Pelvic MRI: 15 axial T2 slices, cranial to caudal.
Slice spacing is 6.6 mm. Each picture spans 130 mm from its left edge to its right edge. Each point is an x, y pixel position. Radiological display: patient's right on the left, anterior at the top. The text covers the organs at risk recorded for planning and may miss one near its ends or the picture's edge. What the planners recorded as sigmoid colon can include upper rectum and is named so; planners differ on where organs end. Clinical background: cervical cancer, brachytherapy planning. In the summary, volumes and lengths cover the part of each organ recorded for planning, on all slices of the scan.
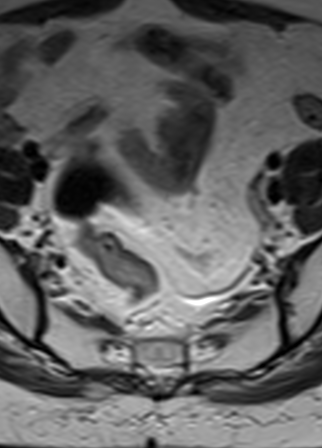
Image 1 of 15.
Points: upper rectum/sigmoid colon (117, 264). The upper rectum/sigmoid colon is seen to the patient's right of the midline.
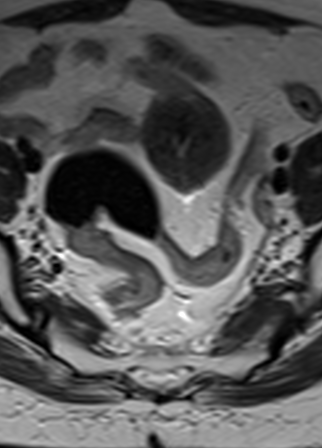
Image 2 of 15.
Points: upper rectum/sigmoid colon (146, 283). The upper rectum/sigmoid colon lies to the patient's right of the midline.
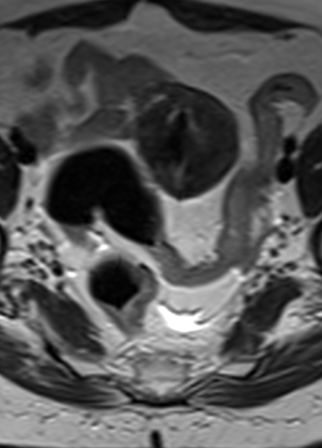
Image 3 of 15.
Points: upper rectum/sigmoid colon (122, 290). The upper rectum/sigmoid colon is seen to the patient's right of the midline.
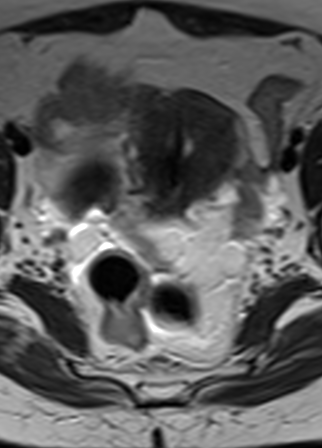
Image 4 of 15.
Points: upper rectum/sigmoid colon (135, 301). The upper rectum/sigmoid colon is seen across the midline.
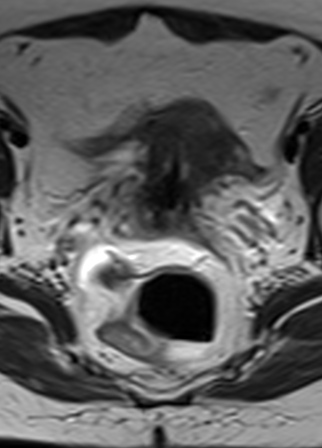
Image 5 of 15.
Points: upper rectum/sigmoid colon (154, 314). The upper rectum/sigmoid colon lies across the midline.
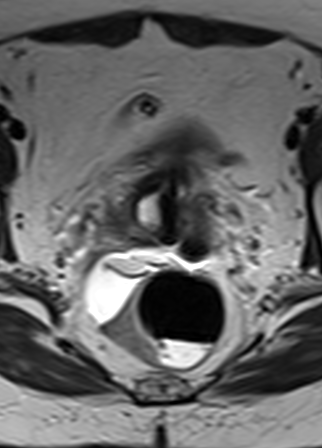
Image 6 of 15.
Points: urinary bladder (146, 106), rectum (172, 319). The urinary bladder is 1.9 x 1.5 cm in width and depth on this image. The rectum is 5.1 x 4.1 cm in width and depth here.
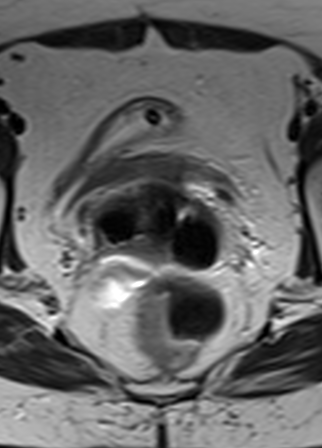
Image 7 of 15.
Points: urinary bladder (98, 164), rectum (177, 312).
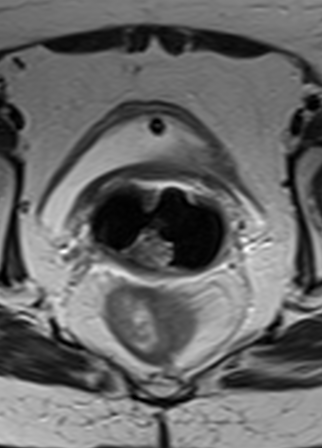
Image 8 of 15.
Points: urinary bladder (140, 130), rectum (151, 322). The urinary bladder is 9.2 x 5.7 cm in width and depth on this image. The rectum measures 3.6 x 3.3 cm (width x depth).
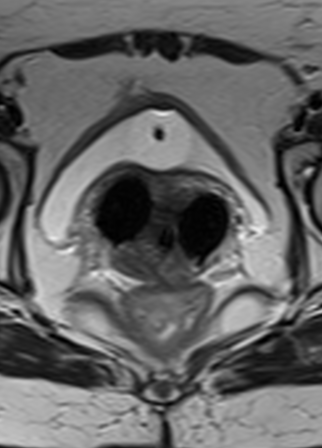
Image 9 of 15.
Points: urinary bladder (156, 130), rectum (164, 314). The urinary bladder and the rectum lie 29 mm apart at their closest.
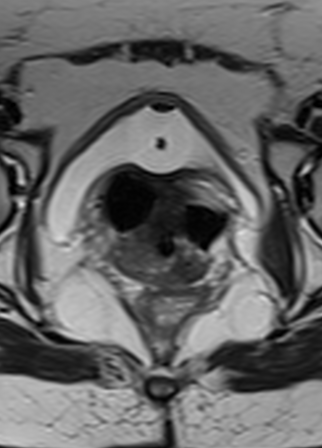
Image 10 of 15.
Points: urinary bladder (156, 130), rectum (161, 312). The urinary bladder is 8.8 x 6.3 cm in width and depth on this image. The urinary bladder and the rectum lie 34 mm apart at their closest.
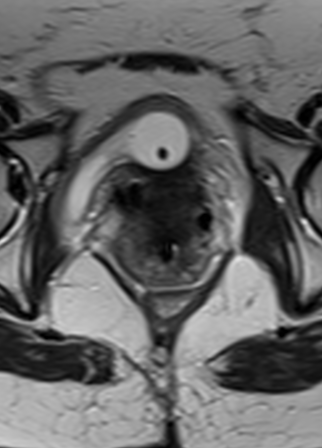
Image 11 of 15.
Points: urinary bladder (161, 132), rectum (161, 304). The urinary bladder is 5.7 x 5.3 cm in width and depth on this image. The rectum measures 2.3 x 1.3 cm (width x depth). A gap of 41 mm separates the urinary bladder from the rectum on this image.
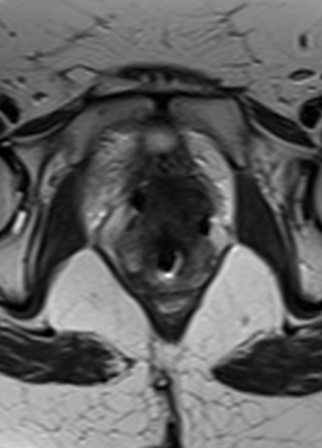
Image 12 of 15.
Points: urinary bladder (156, 135), rectum (167, 309). The urinary bladder measures 1.7 x 1.6 cm (width x depth).
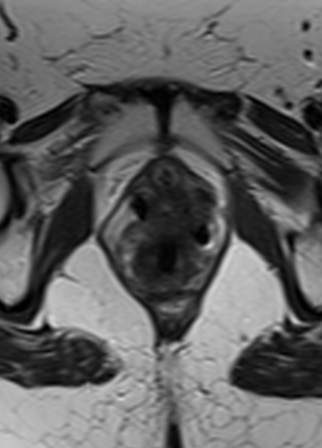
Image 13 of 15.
Points: rectum (169, 314). The rectum measures 2.1 x 1.6 cm (width x depth).
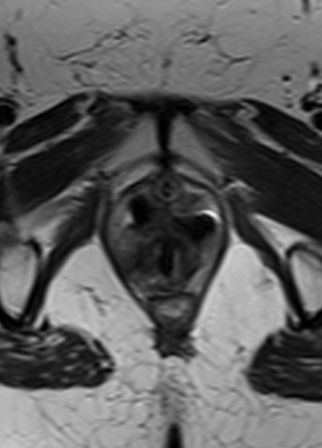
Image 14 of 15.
Points: rectum (175, 309).
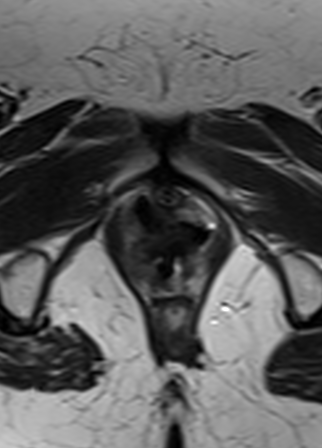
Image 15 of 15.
Points: rectum (177, 314). The rectum is 1.4 x 1.4 cm in width and depth here.
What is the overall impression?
- The urinary bladder takes up about 67 mL and is 4.6 cm tall as recorded.
- The recorded part of the rectum is 6.6 cm tall, about 38 mL.
- The recorded part of the upper rectum/sigmoid colon is 3.3 cm tall, about 31 mL.
- The rectum is deepest on image 6 (41 mm front to back).